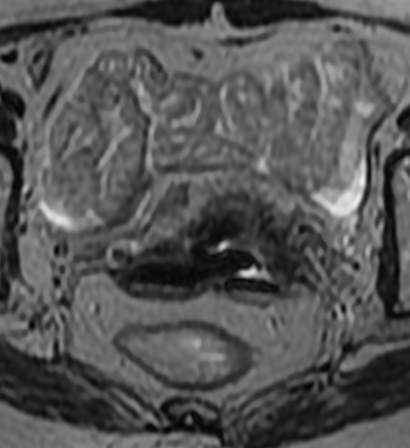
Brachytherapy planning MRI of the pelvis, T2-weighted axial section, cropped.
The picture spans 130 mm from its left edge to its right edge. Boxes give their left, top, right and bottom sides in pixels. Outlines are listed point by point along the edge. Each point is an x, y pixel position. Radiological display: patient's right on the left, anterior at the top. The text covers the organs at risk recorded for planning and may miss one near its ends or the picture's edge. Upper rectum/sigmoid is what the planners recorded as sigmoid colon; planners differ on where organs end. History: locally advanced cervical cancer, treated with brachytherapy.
Organs at risk on this slice: the rectum. The rectum is 43 x 22 mm in width and depth here.
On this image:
- Rectum: box left=116, top=320, right=252, bottom=388